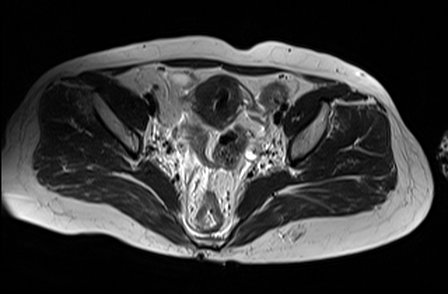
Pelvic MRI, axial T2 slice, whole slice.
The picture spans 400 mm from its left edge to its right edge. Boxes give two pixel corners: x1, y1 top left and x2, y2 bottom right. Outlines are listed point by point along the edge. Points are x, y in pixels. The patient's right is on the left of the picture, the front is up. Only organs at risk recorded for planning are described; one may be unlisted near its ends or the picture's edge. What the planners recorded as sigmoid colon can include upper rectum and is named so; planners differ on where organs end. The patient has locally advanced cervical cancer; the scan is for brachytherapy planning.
This image is taken about 4 cm above the center of the femoral heads. The bladder measures 21 x 12 mm (width x depth).
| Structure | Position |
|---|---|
| bladder | box x1=169 y1=71 x2=192 y2=84 |
| upper rectum/sigmoid colon | box x1=186 y1=168 x2=223 y2=231 |